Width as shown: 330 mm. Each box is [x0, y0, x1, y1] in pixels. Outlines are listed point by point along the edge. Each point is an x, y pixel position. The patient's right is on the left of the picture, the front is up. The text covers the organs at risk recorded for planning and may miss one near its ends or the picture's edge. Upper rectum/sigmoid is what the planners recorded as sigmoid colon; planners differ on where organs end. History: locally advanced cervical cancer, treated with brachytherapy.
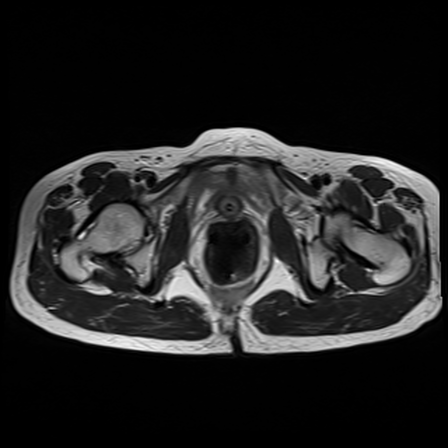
Brachytherapy planning MRI of the pelvis, axial T2-weighted image.
Level: about 1.5 cm caudal to the center of the femoral heads. This slice includes the urinary bladder and the rectum. The rectum measures 2.9 x 2.0 cm (width x depth).
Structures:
- Urinary bladder: outline 220,174 237,174 252,178 265,195 265,206 259,207 249,198 237,191 216,189 202,216 195,219 195,205 200,191 210,178
- Rectum: box [211, 286, 250, 311]